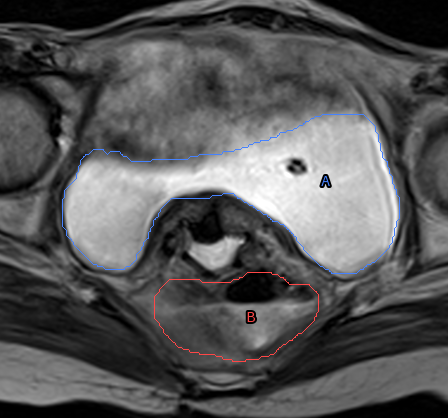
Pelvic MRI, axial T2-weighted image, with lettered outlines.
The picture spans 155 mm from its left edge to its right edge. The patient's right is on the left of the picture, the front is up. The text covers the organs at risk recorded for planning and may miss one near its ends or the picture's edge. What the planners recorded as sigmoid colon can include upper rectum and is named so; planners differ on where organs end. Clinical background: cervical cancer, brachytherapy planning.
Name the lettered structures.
A: urinary bladder
B: rectum
The urinary bladder measures 117 x 56 mm (width x depth). The rectum is 57 x 31 mm in width and depth here.